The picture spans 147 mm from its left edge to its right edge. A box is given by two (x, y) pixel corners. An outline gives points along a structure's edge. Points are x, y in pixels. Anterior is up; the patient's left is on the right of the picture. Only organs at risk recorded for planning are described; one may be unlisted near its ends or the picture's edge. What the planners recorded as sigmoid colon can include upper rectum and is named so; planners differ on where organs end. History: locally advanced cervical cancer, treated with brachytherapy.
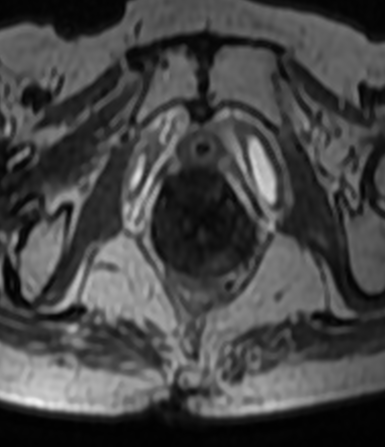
Brachytherapy planning MRI of the pelvis, axial T2-weighted image, close-up.
Organs at risk on this slice: the urinary bladder. This slice cuts the urinary bladder in two places.
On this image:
- Urinary bladder (part 1): outline (158, 125) (166, 127) (168, 133) (156, 149) (141, 192) (135, 194) (129, 188) (131, 174) (147, 133)
- Urinary bladder (part 2): outline (237, 119) (245, 121) (254, 133) (262, 139) (276, 166) (278, 200) (272, 207) (260, 198) (251, 180) (249, 164) (241, 147) (241, 141) (231, 127) (233, 121)